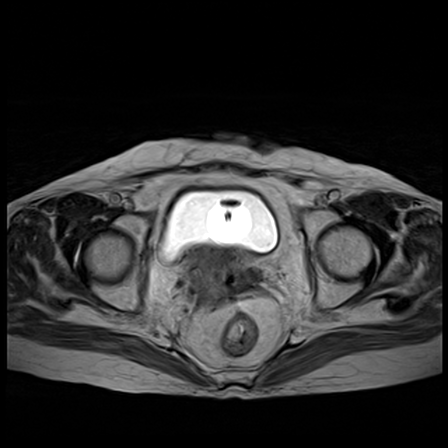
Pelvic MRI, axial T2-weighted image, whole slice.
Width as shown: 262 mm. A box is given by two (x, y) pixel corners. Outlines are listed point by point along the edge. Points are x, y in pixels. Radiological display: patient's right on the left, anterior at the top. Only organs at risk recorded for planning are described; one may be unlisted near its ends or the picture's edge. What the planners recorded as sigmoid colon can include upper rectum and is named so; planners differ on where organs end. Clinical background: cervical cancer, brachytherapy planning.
The slice passes about 1 cm above the center of the femoral heads. The urinary bladder measures 72 x 47 mm (width x depth). A gap of 37 mm separates the urinary bladder from the rectum on this image.
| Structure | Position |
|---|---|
| urinary bladder | outline (188, 184) (242, 185) (259, 192) (279, 217) (276, 247) (259, 252) (233, 245) (199, 244) (188, 248) (179, 261) (164, 262) (157, 251) (163, 220) (177, 191) |
| rectum | outline (238, 314) (248, 315) (251, 321) (256, 325) (258, 340) (245, 356) (233, 357) (227, 354) (223, 349) (221, 336) (223, 329) (228, 321) |
| right femoral head | outline (100, 233) (119, 233) (132, 244) (126, 270) (115, 282) (97, 282) (84, 269) (86, 244) |
| left femoral head | outline (340, 223) (361, 228) (371, 240) (371, 256) (363, 270) (353, 277) (339, 277) (326, 272) (319, 259) (319, 245) (325, 234) |